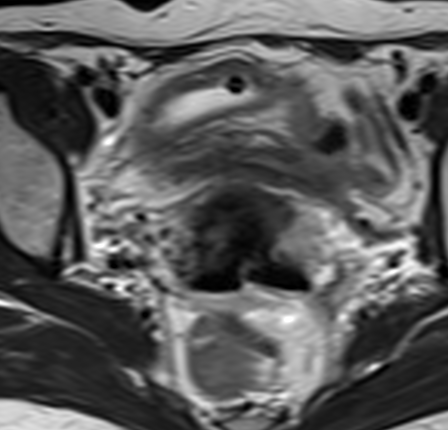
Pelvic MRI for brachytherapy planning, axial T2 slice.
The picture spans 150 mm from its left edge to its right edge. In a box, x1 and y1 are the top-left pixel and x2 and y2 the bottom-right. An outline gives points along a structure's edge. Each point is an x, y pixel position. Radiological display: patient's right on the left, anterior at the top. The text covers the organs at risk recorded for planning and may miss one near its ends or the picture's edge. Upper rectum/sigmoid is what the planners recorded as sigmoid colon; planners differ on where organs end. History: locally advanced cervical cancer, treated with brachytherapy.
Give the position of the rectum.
Outline 211,313 230,313 279,344 279,372 267,384 236,393 211,393 196,381 190,369 190,341 196,325.
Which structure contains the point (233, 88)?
Bladder.
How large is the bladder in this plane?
The bladder measures 55 x 30 mm (width x depth).
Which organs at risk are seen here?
Organs at risk on this image: the bladder and the rectum.
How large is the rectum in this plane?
The rectum measures 31 x 28 mm (width x depth).